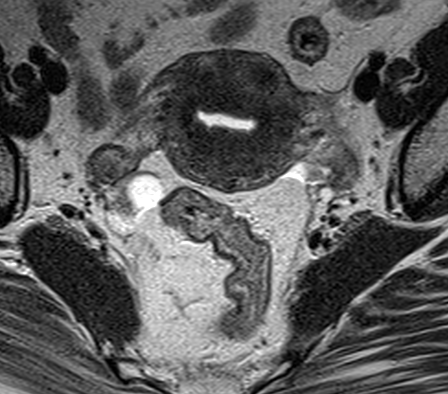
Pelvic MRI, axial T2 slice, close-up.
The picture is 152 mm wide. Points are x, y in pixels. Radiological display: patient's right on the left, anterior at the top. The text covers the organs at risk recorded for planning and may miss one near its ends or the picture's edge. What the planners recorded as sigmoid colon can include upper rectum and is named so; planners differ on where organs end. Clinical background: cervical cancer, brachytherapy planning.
The upper rectum/sigmoid is seen across the midline.
The upper rectum/sigmoid lies at (201, 218).